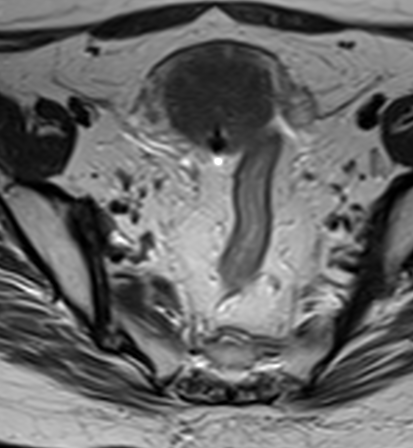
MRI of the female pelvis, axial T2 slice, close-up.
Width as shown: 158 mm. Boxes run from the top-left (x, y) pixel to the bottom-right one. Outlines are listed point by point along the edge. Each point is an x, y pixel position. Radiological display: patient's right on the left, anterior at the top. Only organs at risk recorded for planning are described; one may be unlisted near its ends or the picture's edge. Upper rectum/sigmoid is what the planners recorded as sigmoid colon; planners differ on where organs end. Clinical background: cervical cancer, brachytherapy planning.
Organs at risk on this slice: the upper rectum/sigmoid.
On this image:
- Upper rectum/sigmoid: outline 270,131 282,134 287,145 273,173 268,243 257,268 243,282 229,282 223,257 234,234 234,173